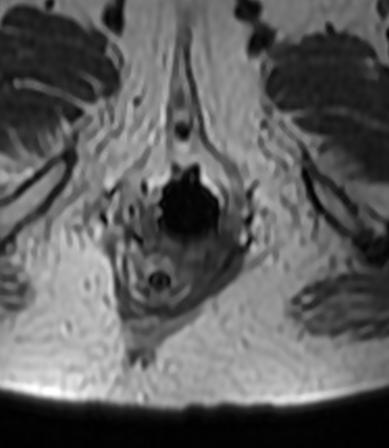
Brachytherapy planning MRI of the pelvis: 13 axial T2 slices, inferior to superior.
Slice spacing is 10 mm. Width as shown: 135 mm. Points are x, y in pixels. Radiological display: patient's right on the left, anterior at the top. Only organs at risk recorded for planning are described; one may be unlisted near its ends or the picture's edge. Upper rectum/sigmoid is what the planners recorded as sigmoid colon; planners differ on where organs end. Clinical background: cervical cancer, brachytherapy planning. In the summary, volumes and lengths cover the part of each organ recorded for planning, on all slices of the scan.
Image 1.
Points: rectum (159, 279).
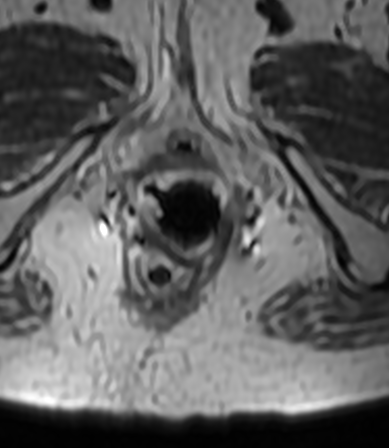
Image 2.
Points: rectum (161, 277).
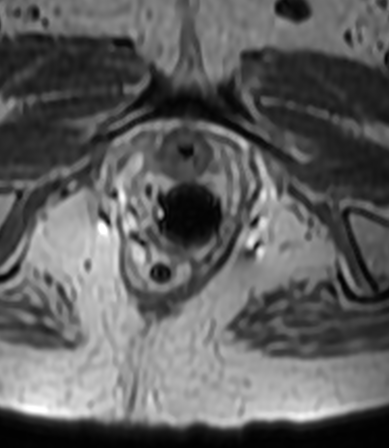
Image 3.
Points: rectum (155, 269). The rectum measures 25 x 30 mm (width x depth).
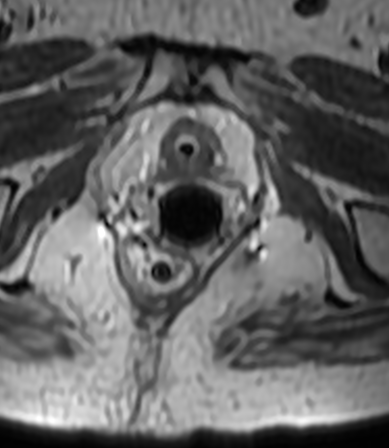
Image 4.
Points: rectum (152, 269).
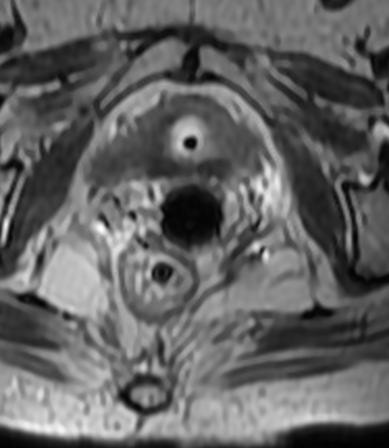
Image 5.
Points: urinary bladder (179, 134), rectum (152, 284). The rectum is 28 x 30 mm in width and depth here.
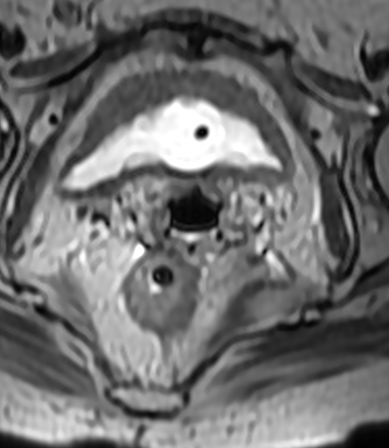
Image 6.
Points: urinary bladder (194, 121), rectum (163, 292). The urinary bladder is 82 x 45 mm in width and depth on this image. The urinary bladder and the rectum lie 26 mm apart at their closest.
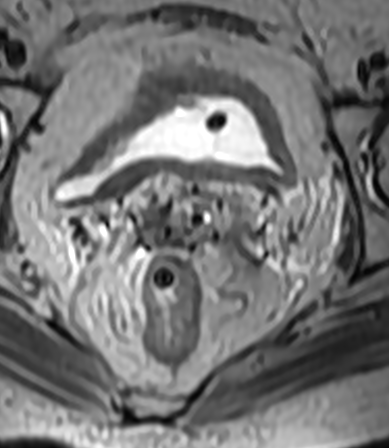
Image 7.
Points: urinary bladder (179, 115), rectum (171, 294). The urinary bladder is 86 x 52 mm in width and depth on this image. The rectum measures 21 x 40 mm (width x depth).
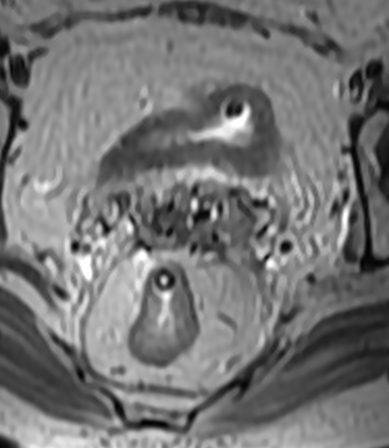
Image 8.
Points: urinary bladder (236, 130), rectum (167, 323). A gap of 33 mm separates the urinary bladder from the rectum on this image.
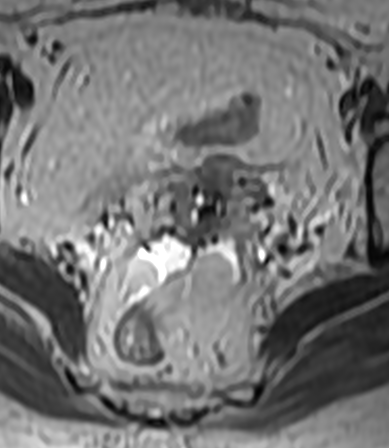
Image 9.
Points: urinary bladder (238, 123), rectum (134, 340). The urinary bladder measures 30 x 18 mm (width x depth). The rectum is 18 x 22 mm in width and depth here.
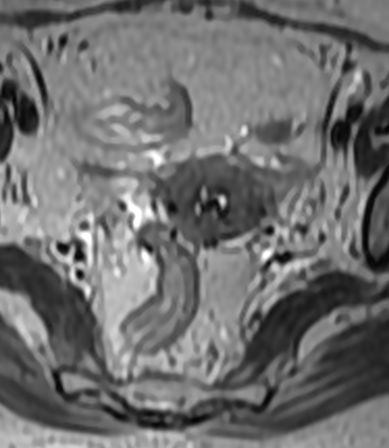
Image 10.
Points: upper rectum/sigmoid (167, 315).
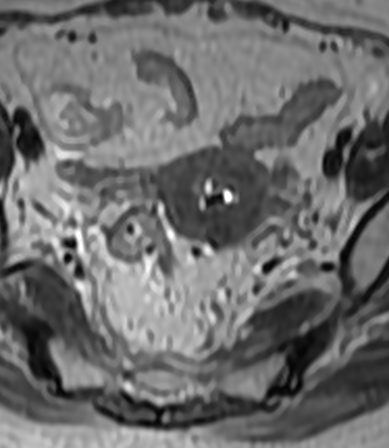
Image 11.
Points: upper rectum/sigmoid (138, 234). The upper rectum/sigmoid lies to the patient's right of the midline.
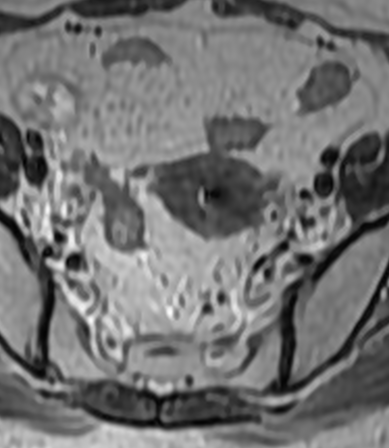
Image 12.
Points: upper rectum/sigmoid (121, 217). The upper rectum/sigmoid lies to the patient's right of the midline.
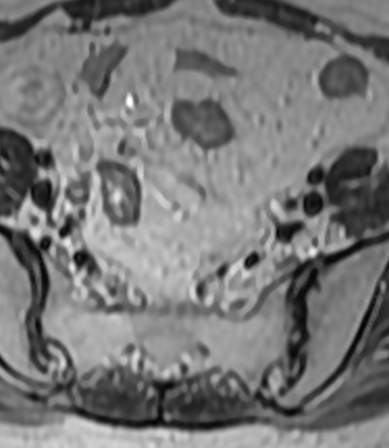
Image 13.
Points: upper rectum/sigmoid (121, 190). The upper rectum/sigmoid is seen to the patient's right of the midline.
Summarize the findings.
Urinary bladder, as recorded: about 82 mL, 5.0 cm tall. The recorded part of the rectum is 9.0 cm tall, about 43 mL. Upper rectum/sigmoid, recorded part: about 17 mL over 4.0 cm in height. The rectum is deepest on image 7 (40 mm front to back).